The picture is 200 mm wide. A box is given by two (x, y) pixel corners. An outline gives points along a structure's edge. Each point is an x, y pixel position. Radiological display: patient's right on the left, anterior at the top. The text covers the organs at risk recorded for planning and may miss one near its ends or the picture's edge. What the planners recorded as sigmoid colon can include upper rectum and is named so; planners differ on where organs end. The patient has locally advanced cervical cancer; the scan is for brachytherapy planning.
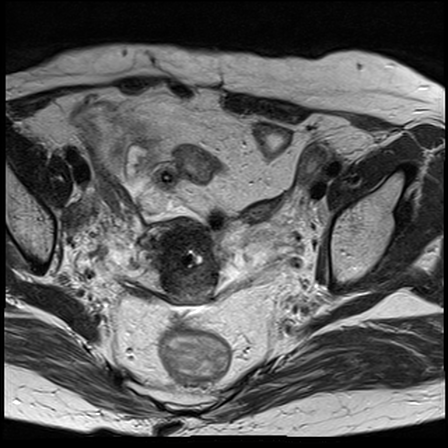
Brachytherapy planning MRI of the pelvis, T2-weighted axial section, whole slice.
This image is taken about 3 cm above the center of the femoral heads. The urinary bladder measures 12 x 9 mm (width x depth).
The urinary bladder occupies outline (158, 167) (170, 167) (175, 171) (177, 181) (174, 185) (160, 186) (151, 181) (150, 172) (151, 170).
Rectum: outline (175, 328) (221, 339) (231, 350) (223, 374) (206, 381) (186, 381) (171, 374) (160, 360) (158, 345) (163, 336).